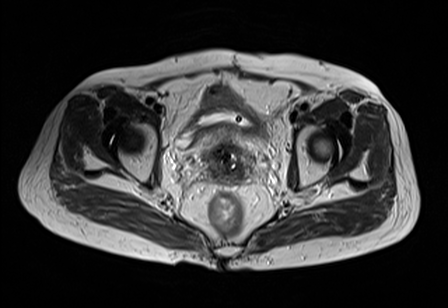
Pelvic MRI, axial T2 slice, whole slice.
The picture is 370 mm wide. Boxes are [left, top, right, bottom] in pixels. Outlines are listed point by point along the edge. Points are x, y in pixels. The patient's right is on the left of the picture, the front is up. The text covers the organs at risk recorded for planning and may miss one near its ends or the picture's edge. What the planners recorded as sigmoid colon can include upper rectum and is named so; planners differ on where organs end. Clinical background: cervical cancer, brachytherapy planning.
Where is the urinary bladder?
Outline 219,81 230,86 244,98 261,123 261,130 256,135 247,135 235,125 219,123 205,128 189,150 178,150 172,144 172,139 196,111 205,90.
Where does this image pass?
The slice passes about 2 cm cranial to the center of the femoral heads.
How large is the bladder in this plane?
The urinary bladder measures 7.4 x 5.8 cm (width x depth).
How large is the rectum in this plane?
The rectum measures 2.8 x 3.7 cm (width x depth).
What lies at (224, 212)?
Rectum.
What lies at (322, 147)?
Left femoral head.